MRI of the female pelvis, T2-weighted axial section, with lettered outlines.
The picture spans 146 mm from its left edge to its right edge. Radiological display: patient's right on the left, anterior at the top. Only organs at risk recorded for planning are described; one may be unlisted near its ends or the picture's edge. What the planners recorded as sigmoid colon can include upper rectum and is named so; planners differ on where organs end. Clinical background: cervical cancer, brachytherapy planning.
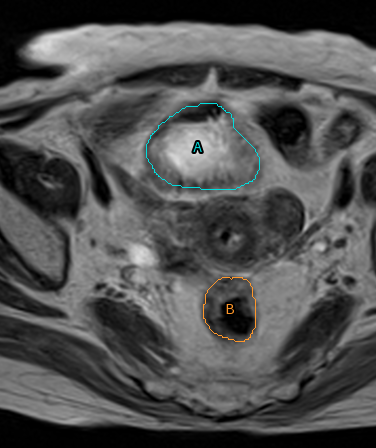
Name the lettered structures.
A: bladder
B: rectum
The rectum measures 20 x 25 mm (width x depth).